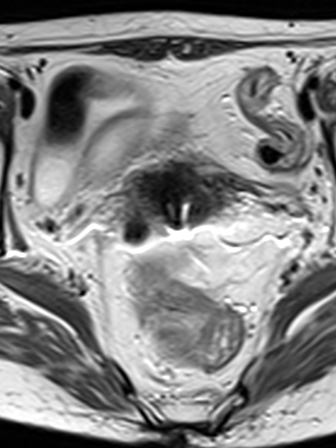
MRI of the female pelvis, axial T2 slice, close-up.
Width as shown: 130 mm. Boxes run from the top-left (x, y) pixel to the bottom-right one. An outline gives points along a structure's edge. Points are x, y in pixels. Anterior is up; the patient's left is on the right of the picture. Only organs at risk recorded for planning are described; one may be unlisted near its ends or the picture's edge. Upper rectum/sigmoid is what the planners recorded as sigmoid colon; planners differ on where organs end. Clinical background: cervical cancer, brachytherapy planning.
Organs at risk on this slice: the rectum. The rectum is 46 x 42 mm in width and depth here.
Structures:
- Rectum: box (124, 265) to (242, 373)